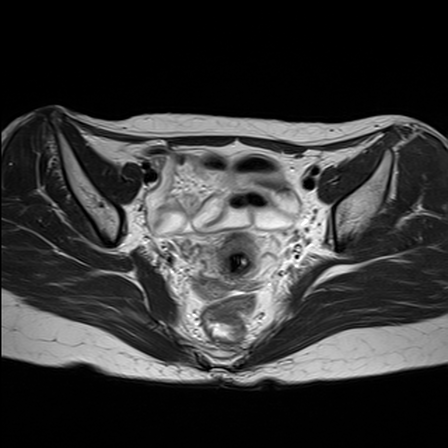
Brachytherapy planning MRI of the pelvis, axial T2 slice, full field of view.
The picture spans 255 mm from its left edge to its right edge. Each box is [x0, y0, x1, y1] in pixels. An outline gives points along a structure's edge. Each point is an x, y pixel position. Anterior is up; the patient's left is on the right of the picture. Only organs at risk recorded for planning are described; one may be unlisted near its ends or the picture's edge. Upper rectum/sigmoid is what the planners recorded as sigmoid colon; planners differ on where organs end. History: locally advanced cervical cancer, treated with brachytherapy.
This image is taken about 4 cm cranial to the center of the femoral heads. Organs at risk on this image: the upper rectum/sigmoid colon. This slice cuts the upper rectum/sigmoid colon in two places.
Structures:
- Upper rectum/sigmoid colon (part 1): outline 193,273 207,273 219,282 234,283 238,280 251,280 258,283 259,287 256,290 228,290 216,297 200,296 195,291 191,283 191,276
- Upper rectum/sigmoid colon (part 2): outline 234,294 251,294 254,297 254,310 240,312 244,338 235,343 226,343 213,339 207,333 199,322 199,314 210,304